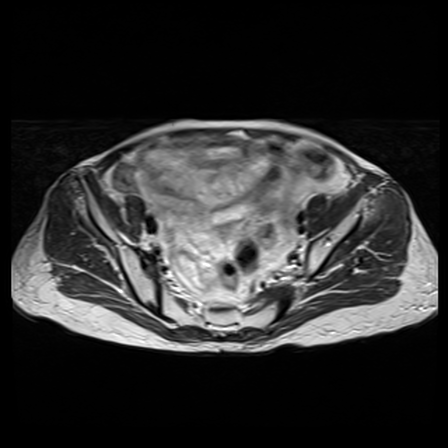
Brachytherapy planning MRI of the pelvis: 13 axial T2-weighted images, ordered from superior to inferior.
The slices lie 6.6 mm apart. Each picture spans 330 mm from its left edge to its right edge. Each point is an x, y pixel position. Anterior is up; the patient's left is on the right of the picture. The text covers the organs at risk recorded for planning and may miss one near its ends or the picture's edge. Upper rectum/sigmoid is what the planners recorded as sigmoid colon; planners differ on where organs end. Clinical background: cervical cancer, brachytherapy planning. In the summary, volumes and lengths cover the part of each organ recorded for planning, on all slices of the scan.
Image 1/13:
This image is taken about 5.5 cm cranial to the center of the femoral heads. Points: urinary bladder (226, 179).
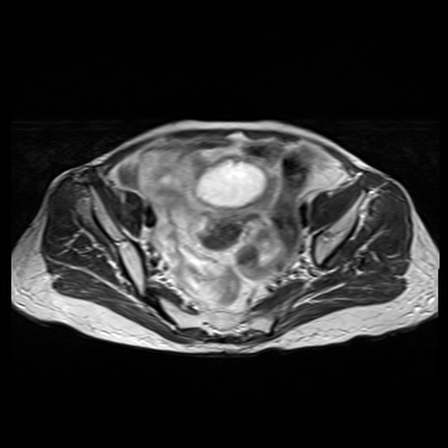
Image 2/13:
This image is taken about 5 cm cranial to the center of the femoral heads. Points: urinary bladder (234, 182). The urinary bladder measures 55 x 39 mm (width x depth).
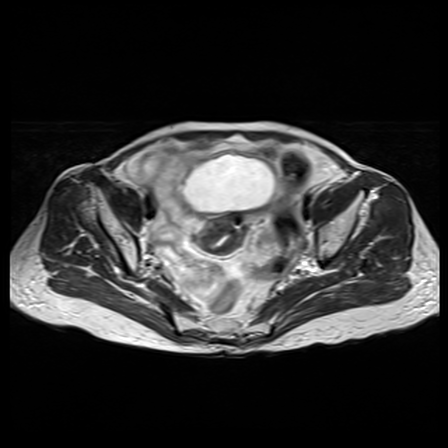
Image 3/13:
The slice passes about 4 cm cranial to the center of the femoral heads. Points: urinary bladder (221, 182), upper rectum/sigmoid (283, 238). The upper rectum/sigmoid is seen across the midline. The upper rectum/sigmoid lies 2 mm from the urinary bladder.
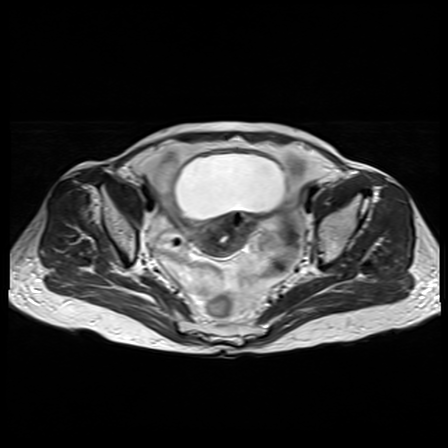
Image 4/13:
The slice passes about 3.5 cm cranial to the center of the femoral heads. Points: urinary bladder (217, 181), upper rectum/sigmoid (282, 238). The upper rectum/sigmoid lies across the midline. The upper rectum/sigmoid lies 2 mm from the urinary bladder.
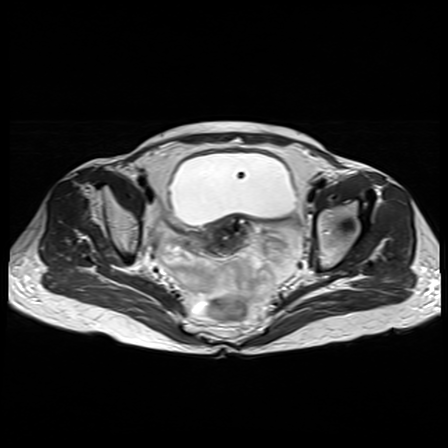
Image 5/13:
The slice passes about 3 cm cranial to the center of the femoral heads. Points: urinary bladder (203, 188), upper rectum/sigmoid (235, 280). The upper rectum/sigmoid lies across the midline. The upper rectum/sigmoid lies 6 mm from the urinary bladder.
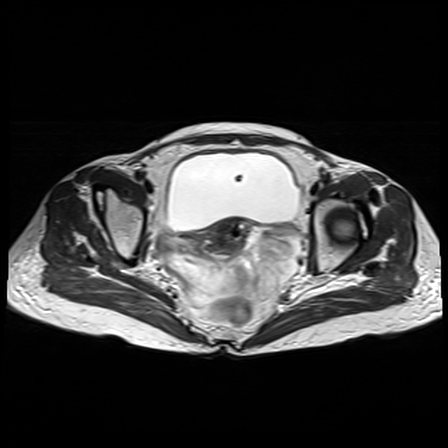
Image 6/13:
Level: about 2 cm cranial to the center of the femoral heads. Points: urinary bladder (214, 184), upper rectum/sigmoid (277, 256), left femoral head (343, 227). The upper rectum/sigmoid is seen across the midline. The upper rectum/sigmoid comes within 3 mm of the urinary bladder.
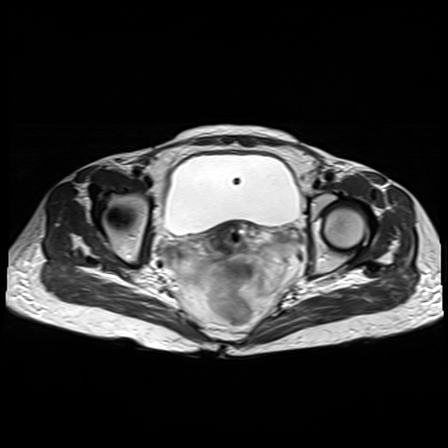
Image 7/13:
Level: about 1.5 cm cranial to the center of the femoral heads. Points: urinary bladder (206, 188), upper rectum/sigmoid (224, 284), right femoral head (123, 219), left femoral head (343, 227). The upper rectum/sigmoid is seen across the midline. The upper rectum/sigmoid comes within 7 mm of the urinary bladder.
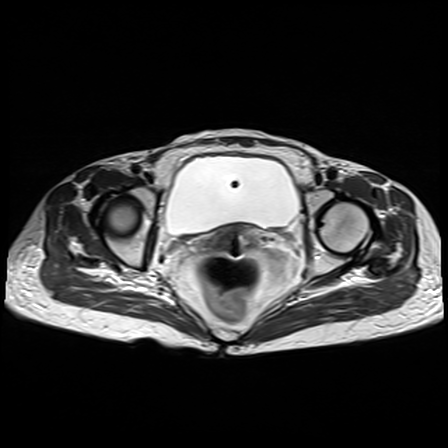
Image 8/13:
The slice passes about 1 cm above the center of the femoral heads. Points: urinary bladder (206, 192), rectum (227, 286), right femoral head (123, 216), left femoral head (346, 226). The rectum measures 47 x 46 mm (width x depth).
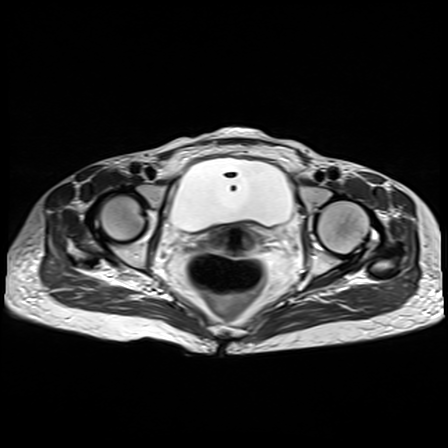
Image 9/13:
The slice passes near the widest part of the femoral heads. Points: urinary bladder (213, 191), rectum (228, 286), right femoral head (123, 217), left femoral head (342, 226). The urinary bladder and the rectum lie 18 mm apart at their closest.
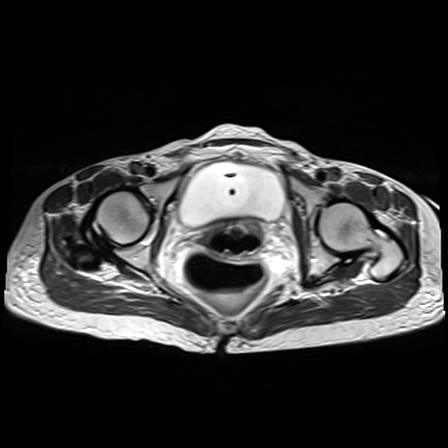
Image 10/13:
Level: near the center of the femoral heads. Points: urinary bladder (221, 189), rectum (228, 284), right femoral head (125, 219).
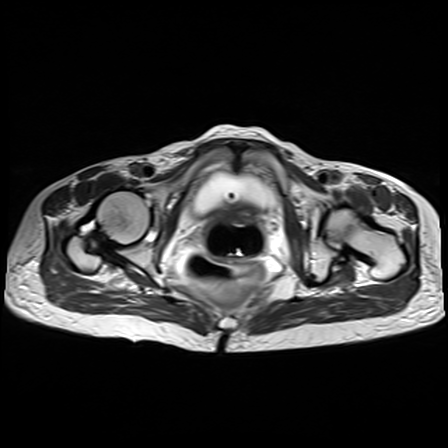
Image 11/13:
This image is taken about 1 cm below the center of the femoral heads. Points: urinary bladder (217, 189), rectum (227, 284), right femoral head (123, 217). The rectum is 61 x 41 mm in width and depth here.
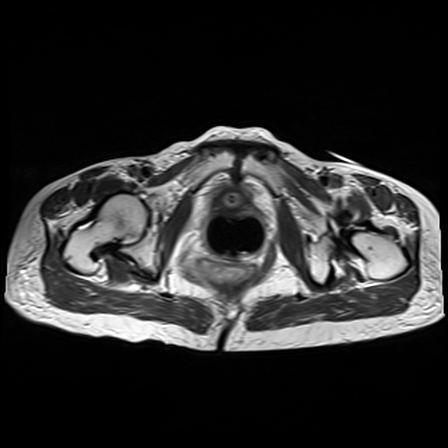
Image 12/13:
Level: about 2 cm caudal to the center of the femoral heads. Points: rectum (231, 279).
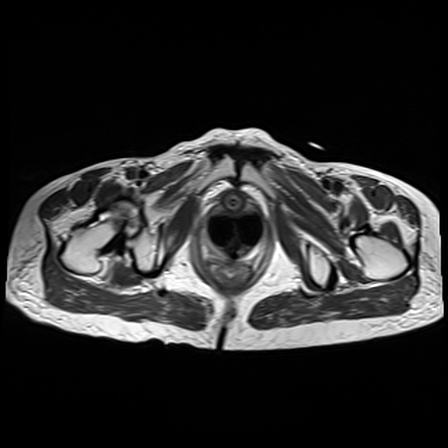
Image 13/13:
Level: about 2.5 cm below the center of the femoral heads. Points: rectum (230, 275).
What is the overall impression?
- The urinary bladder takes up about 247 mL and is 7.3 cm tall as recorded.
- Rectum, recorded part: about 56 mL over 4.0 cm.
- Upper rectum/sigmoid, recorded part: about 128 mL over 3.6 cm in height.
- The rectum is deepest on image 9 (48 mm front to back).
- The femoral heads are widest near image 9.